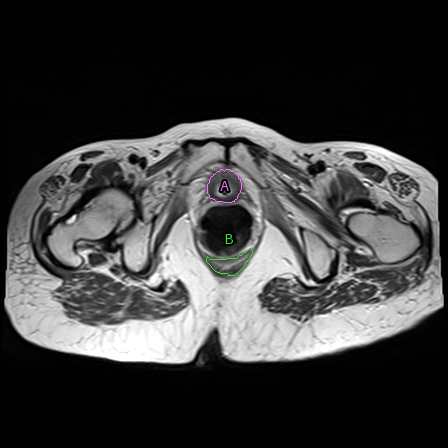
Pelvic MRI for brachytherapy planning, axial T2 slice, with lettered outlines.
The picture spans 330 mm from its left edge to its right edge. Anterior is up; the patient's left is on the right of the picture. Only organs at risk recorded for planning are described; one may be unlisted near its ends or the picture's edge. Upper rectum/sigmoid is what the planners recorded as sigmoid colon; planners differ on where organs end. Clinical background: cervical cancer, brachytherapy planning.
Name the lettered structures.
A: urinary bladder
B: rectum
The slice passes about 2 cm below the center of the femoral heads. The urinary bladder measures 26 x 25 mm (width x depth). The rectum measures 35 x 21 mm (width x depth).